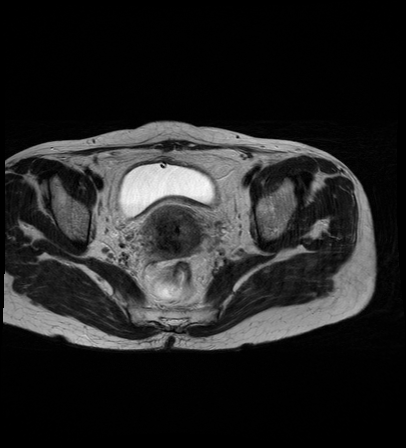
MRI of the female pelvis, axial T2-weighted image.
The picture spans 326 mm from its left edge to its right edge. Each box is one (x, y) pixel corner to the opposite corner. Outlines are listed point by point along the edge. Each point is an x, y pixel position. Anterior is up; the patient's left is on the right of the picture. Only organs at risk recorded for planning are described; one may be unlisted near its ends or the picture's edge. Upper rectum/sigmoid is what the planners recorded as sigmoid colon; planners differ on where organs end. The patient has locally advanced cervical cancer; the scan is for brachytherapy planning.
This image is taken about 2.5 cm above the center of the femoral heads. Organs at risk on this image: the urinary bladder and the rectum.
Positions:
- Urinary bladder: outline 143,161 169,161 209,173 220,191 219,201 213,206 206,206 186,198 166,198 149,204 135,217 125,216 118,204 119,183 131,166
- Rectum: outline 179,260 188,265 191,272 189,283 194,287 194,292 180,303 159,301 150,291 150,281 161,267